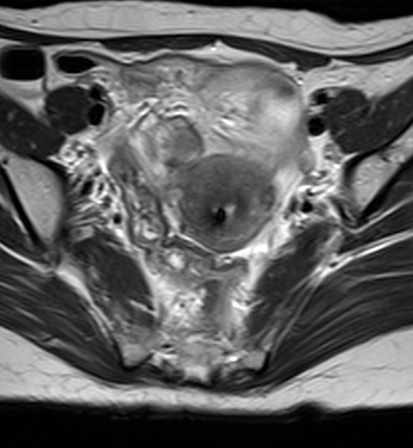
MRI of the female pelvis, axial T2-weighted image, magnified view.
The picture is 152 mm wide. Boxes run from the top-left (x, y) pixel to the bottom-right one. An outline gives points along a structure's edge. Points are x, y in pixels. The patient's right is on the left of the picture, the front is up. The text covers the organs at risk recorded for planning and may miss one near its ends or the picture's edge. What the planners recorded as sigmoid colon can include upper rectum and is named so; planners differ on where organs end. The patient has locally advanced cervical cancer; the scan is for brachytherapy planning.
This slice includes the upper rectum/sigmoid. The upper rectum/sigmoid is seen across the midline.
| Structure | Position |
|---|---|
| upper rectum/sigmoid | outline 117,148 130,156 141,182 160,199 167,230 180,243 206,251 217,264 236,258 247,260 245,282 236,294 230,323 221,331 191,325 182,314 182,301 191,286 167,279 132,243 124,202 109,180 109,165 |